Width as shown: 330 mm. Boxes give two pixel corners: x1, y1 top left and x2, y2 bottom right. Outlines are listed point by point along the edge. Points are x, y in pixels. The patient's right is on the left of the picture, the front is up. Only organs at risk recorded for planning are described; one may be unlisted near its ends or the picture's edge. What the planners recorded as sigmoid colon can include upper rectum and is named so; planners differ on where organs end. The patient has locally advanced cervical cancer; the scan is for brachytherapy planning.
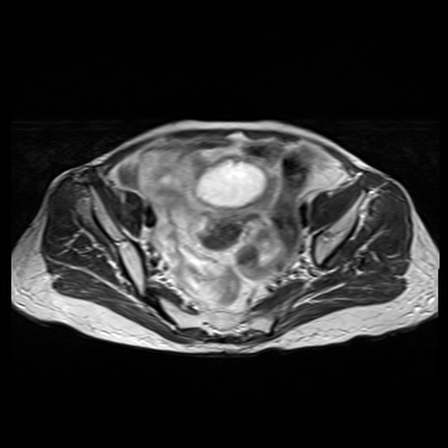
Brachytherapy planning MRI of the pelvis, T2-weighted axial section, full field of view.
The slice passes about 5 cm above the center of the femoral heads. The urinary bladder measures 55 x 39 mm (width x depth).
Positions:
- Urinary bladder: box x1=195 y1=155 x2=268 y2=208